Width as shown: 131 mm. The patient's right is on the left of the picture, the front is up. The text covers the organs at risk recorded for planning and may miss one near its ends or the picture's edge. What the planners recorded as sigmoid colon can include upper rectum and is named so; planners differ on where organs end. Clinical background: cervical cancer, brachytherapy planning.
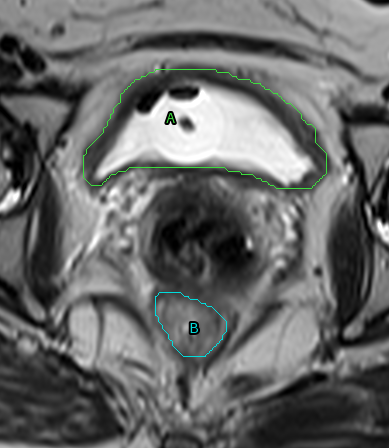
Pelvic MRI, axial T2 slice, with some structures outlined and lettered.
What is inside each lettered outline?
A: urinary bladder
B: rectum
A gap of 42 mm separates the urinary bladder from the rectum on this image.